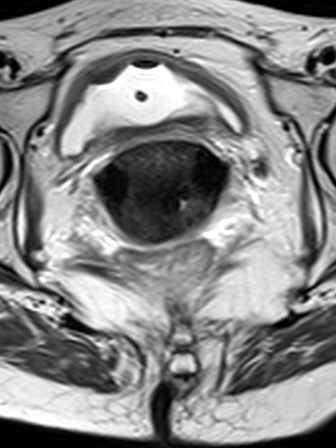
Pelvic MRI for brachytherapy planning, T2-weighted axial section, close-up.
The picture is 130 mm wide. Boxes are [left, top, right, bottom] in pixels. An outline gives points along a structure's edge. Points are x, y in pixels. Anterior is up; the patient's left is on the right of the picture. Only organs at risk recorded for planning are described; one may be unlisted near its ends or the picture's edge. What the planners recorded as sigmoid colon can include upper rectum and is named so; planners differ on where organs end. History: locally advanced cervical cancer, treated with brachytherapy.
The rectum is 3.8 x 2.2 cm in width and depth here. A gap of 39 mm separates the urinary bladder from the rectum on this image.
Structures:
- Urinary bladder: box [53, 49, 249, 159]
- Rectum: box [116, 240, 213, 298]